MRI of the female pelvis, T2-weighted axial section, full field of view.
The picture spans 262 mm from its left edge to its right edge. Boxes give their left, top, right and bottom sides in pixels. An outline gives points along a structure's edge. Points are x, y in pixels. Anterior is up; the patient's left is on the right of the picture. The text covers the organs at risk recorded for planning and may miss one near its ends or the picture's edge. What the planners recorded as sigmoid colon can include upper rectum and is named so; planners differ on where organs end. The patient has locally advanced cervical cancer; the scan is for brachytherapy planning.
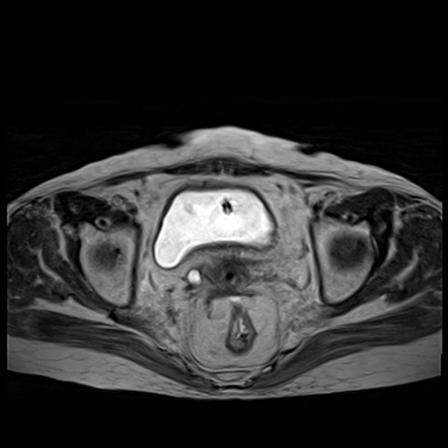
The slice passes about 2 cm above the center of the femoral heads. The urinary bladder is 7.2 x 5.2 cm in width and depth on this image.
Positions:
- Urinary bladder: box left=153, top=182, right=275, bottom=269
- Rectum: box left=225, top=305, right=255, bottom=352
- Right femoral head: box left=92, top=242, right=124, bottom=271
- Left femoral head: box left=329, top=232, right=364, bottom=271